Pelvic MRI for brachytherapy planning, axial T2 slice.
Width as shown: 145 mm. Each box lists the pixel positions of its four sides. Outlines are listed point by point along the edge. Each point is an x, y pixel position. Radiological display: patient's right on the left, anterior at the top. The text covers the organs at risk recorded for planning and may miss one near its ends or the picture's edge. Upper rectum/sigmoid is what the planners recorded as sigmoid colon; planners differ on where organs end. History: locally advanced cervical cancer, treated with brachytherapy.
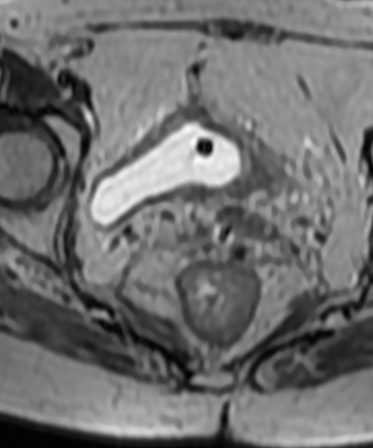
Organs at risk on this image: the bladder and the rectum. The bladder is 81 x 62 mm in width and depth on this image. The rectum is 33 x 34 mm in width and depth here.
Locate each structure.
The bladder lies at outline (192, 66) (200, 73) (198, 89) (206, 105) (254, 143) (289, 157) (293, 184) (252, 196) (177, 196) (110, 225) (93, 223) (89, 204) (95, 184) (180, 105).
Rectum: box left=177, top=259, right=260, bottom=345.